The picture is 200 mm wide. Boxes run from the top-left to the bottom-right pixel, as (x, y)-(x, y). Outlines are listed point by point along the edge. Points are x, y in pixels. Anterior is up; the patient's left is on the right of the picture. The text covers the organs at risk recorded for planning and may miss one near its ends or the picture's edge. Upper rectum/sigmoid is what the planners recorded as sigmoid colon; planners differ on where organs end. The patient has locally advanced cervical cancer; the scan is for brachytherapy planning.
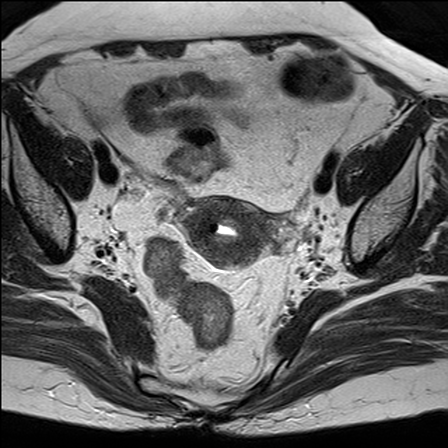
Pelvic MRI for brachytherapy planning, axial T2 slice.
This image is taken about 4 cm cranial to the center of the femoral heads.
The upper rectum/sigmoid is seen at outline (154, 235) (179, 244) (181, 268) (189, 277) (217, 284) (227, 294) (230, 314) (226, 331) (217, 343) (200, 343) (196, 338) (196, 326) (182, 318) (177, 307) (163, 300) (157, 284) (147, 275) (143, 255) (149, 238).